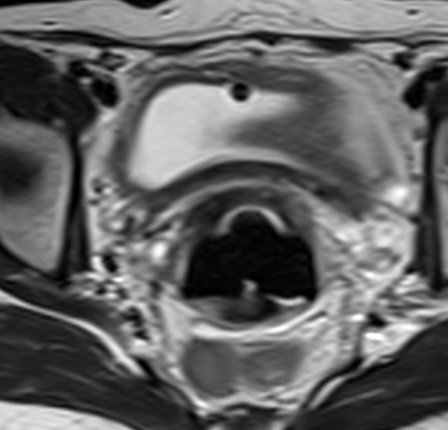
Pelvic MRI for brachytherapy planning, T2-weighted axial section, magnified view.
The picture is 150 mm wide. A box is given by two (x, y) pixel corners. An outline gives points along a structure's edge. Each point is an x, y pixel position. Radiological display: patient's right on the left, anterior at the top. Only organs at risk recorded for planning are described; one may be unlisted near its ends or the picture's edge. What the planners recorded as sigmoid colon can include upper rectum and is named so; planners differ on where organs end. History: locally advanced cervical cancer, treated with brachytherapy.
The urinary bladder measures 82 x 51 mm (width x depth). The rectum is 47 x 21 mm in width and depth here.
[{"name": "urinary bladder", "at": "box (120, 65)-(367, 215)"}, {"name": "rectum", "at": "box (185, 331)-(326, 391)"}]